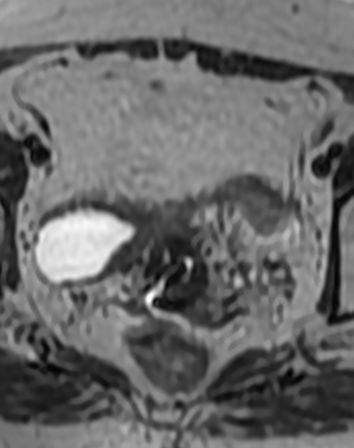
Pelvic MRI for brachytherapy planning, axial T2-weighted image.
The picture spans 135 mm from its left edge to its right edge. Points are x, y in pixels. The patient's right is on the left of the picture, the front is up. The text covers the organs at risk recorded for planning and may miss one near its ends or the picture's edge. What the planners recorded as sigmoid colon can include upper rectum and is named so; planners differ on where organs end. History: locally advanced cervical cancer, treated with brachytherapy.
The rectum measures 3.4 x 2.7 cm (width x depth).
[{"name": "urinary bladder", "at": "(83, 238)"}, {"name": "rectum", "at": "(171, 362)"}]